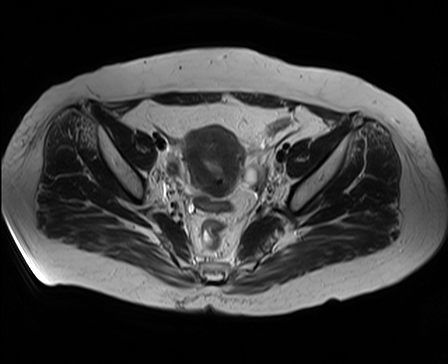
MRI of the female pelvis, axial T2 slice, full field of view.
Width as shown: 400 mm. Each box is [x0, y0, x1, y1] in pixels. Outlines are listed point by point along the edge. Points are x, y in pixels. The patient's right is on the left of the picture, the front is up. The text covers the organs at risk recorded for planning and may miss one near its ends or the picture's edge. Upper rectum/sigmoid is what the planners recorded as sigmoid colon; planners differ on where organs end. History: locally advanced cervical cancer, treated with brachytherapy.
This image is taken about 5 cm above the center of the femoral heads. Organs at risk on this slice: the upper rectum/sigmoid colon. The upper rectum/sigmoid colon appears as two separate parts on this slice.
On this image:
- Upper rectum/sigmoid colon (part 1): outline 196,196 203,196 213,203 227,200 230,203 230,209 227,212 203,212 192,202
- Upper rectum/sigmoid colon (part 2): outline 206,220 216,220 224,224 217,234 219,245 214,249 206,249 202,245 202,224